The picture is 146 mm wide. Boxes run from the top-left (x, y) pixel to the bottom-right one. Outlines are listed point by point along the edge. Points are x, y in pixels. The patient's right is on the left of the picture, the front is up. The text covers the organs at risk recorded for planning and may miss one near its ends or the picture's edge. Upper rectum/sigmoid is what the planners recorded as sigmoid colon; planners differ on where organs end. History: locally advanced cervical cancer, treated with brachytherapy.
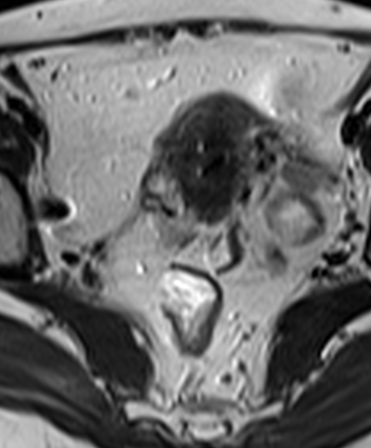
Brachytherapy planning MRI of the pelvis, axial T2-weighted image.
The rectum is 26 x 36 mm in width and depth here.
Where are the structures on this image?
The rectum is seen at box (156, 261) to (222, 352).